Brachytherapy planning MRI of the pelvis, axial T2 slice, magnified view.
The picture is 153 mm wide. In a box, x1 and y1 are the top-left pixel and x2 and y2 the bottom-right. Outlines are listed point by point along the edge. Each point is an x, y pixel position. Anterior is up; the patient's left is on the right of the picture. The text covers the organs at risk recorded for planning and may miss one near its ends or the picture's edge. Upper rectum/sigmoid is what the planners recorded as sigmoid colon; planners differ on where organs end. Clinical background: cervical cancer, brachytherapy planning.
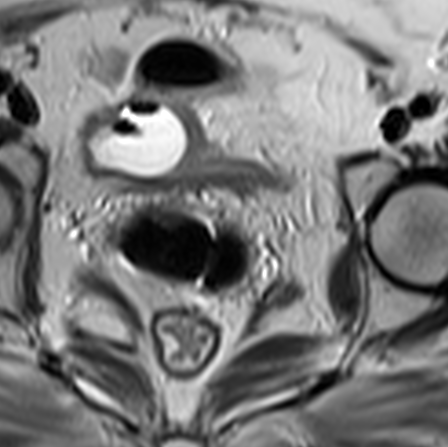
The rectum is 2.2 x 2.4 cm in width and depth here.
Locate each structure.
Urinary bladder: box x1=80 y1=33 x2=273 y2=189.
Rectum: box x1=153 y1=306 x2=218 y2=375.